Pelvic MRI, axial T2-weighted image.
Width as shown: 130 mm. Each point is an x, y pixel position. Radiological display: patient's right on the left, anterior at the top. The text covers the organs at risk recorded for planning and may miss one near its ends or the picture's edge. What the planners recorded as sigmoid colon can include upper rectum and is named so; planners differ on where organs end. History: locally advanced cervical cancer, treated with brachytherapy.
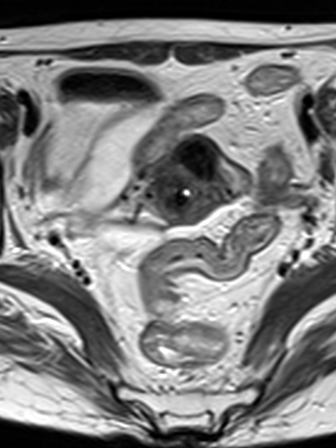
Organs at risk on this image: the upper rectum/sigmoid. The upper rectum/sigmoid is seen across the midline.
The upper rectum/sigmoid lies at (185, 343).